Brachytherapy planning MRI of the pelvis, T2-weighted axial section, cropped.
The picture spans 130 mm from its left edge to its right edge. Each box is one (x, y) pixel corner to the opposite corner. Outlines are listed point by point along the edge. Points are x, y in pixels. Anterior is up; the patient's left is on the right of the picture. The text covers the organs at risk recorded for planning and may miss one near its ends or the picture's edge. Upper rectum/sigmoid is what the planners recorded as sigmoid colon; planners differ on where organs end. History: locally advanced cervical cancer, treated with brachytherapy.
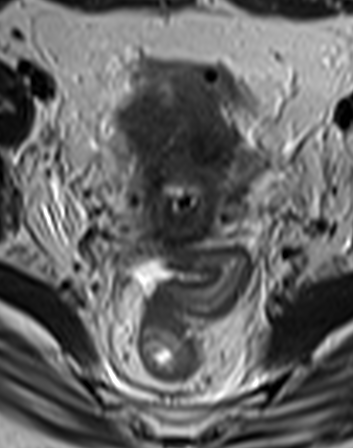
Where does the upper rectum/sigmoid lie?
The upper rectum/sigmoid is seen across the midline.
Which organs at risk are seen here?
Organs at risk on this image: the urinary bladder and the upper rectum/sigmoid.
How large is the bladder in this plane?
The urinary bladder measures 46 x 21 mm (width x depth).
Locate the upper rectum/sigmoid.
Outline 202,246 239,246 249,256 249,273 219,314 185,317 195,358 181,375 158,375 137,351 141,317 161,283 178,273 168,260.
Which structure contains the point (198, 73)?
Urinary bladder.